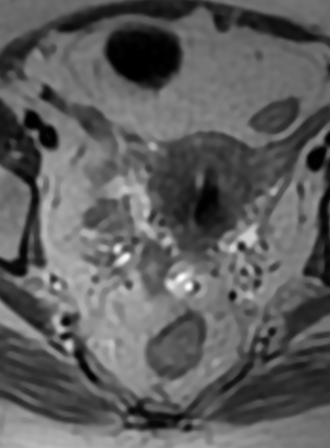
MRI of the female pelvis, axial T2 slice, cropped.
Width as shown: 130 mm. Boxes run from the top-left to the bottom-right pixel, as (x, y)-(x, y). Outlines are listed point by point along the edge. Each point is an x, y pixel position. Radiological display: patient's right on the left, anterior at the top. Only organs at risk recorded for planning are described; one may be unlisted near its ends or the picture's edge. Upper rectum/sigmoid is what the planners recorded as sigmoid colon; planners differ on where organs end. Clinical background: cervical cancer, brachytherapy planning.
This slice includes the rectum and the upper rectum/sigmoid colon. The upper rectum/sigmoid colon is seen to the patient's right of the midline.
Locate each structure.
The rectum is seen at box (147, 313)-(203, 375).
The upper rectum/sigmoid colon occupies box (85, 196)-(169, 284).